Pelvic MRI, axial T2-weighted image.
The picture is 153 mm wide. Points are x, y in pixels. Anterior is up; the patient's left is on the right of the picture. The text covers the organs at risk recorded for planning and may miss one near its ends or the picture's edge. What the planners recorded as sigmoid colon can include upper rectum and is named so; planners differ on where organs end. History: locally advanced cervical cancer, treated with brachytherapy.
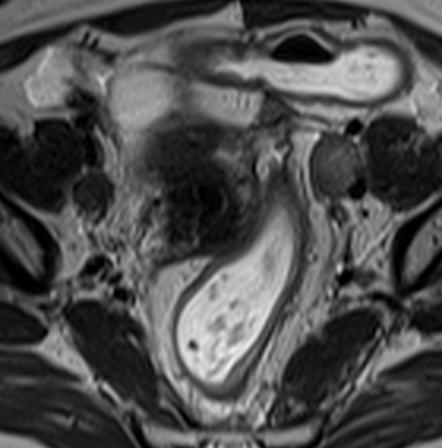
Organs at risk on this slice: the bladder and the upper rectum/sigmoid. The bladder measures 23 x 26 mm (width x depth). The upper rectum/sigmoid lies across the midline.
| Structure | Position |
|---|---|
| bladder | (140, 93) |
| upper rectum/sigmoid | (222, 330) |